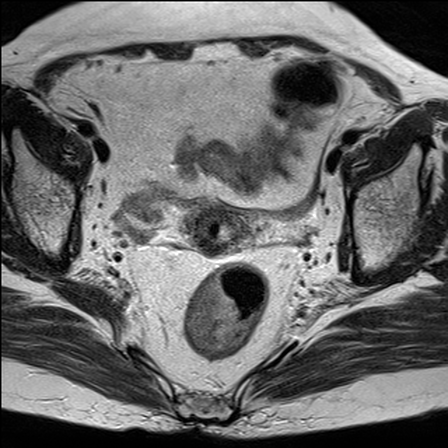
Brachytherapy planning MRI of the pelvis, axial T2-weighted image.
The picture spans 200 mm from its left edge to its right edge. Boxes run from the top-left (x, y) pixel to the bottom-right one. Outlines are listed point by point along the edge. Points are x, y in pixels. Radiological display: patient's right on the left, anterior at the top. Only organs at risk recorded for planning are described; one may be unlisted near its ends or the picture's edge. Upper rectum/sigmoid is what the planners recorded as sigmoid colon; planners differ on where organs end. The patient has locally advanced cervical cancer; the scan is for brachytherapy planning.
This image is taken about 2.5 cm above the center of the femoral heads. The rectum is 3.9 x 4.4 cm in width and depth here.
The rectum is seen at outline 227,263 252,263 263,273 269,307 234,356 209,360 191,349 182,332 182,314 199,283.